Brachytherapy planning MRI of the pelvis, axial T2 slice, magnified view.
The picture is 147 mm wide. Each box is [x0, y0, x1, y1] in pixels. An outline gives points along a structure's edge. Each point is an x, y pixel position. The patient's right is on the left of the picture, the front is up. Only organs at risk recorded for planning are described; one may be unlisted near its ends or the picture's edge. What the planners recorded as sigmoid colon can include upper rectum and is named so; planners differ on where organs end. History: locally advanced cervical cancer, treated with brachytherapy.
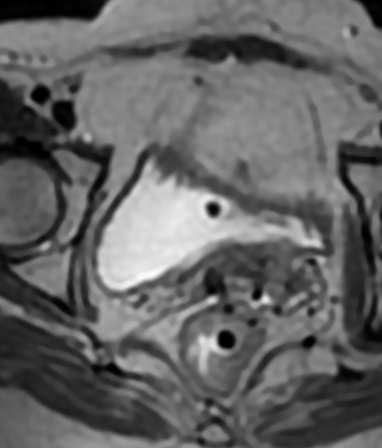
This slice includes the urinary bladder and the rectum. The rectum measures 34 x 34 mm (width x depth). The urinary bladder and the rectum lie 17 mm apart at their closest.
The urinary bladder is seen at outline 153,141 180,145 253,200 280,206 324,202 333,220 328,247 322,253 300,253 267,241 229,247 196,257 155,284 111,296 94,267 96,233 133,174 135,159.
The rectum occupies outline 212,304 237,304 263,324 261,341 223,392 212,392 190,375 176,355 182,326.